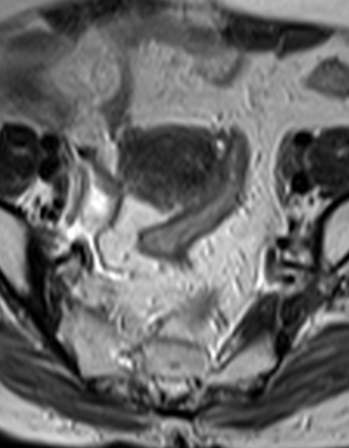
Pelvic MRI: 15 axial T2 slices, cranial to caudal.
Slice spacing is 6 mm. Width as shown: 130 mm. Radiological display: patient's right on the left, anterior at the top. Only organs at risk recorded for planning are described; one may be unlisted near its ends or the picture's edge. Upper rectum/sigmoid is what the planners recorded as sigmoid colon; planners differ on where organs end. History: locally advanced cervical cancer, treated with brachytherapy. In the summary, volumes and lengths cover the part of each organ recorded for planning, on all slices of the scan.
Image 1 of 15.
This slice includes the upper rectum/sigmoid. The upper rectum/sigmoid lies across the midline.
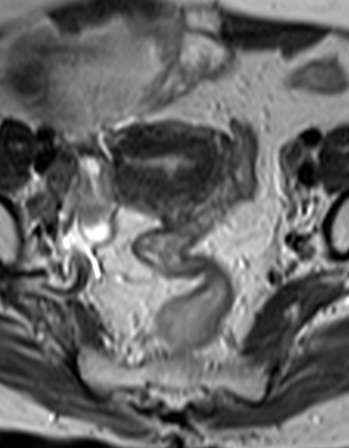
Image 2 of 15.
Organs at risk on this image: the upper rectum/sigmoid. The upper rectum/sigmoid is seen across the midline.
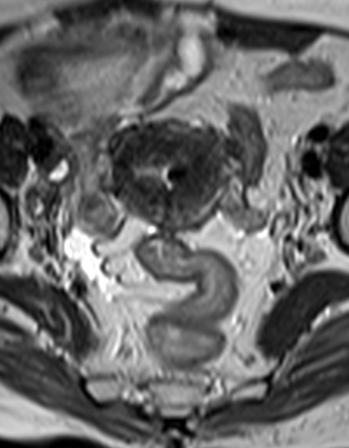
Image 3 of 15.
Organs at risk on this image: the upper rectum/sigmoid. The upper rectum/sigmoid lies across the midline.
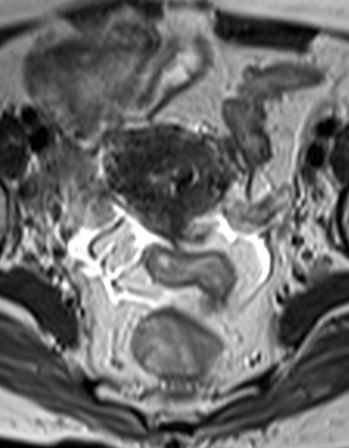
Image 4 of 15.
This slice includes the rectum and the upper rectum/sigmoid. The rectum is 3.4 x 2.7 cm in width and depth here. The upper rectum/sigmoid is seen across the midline.
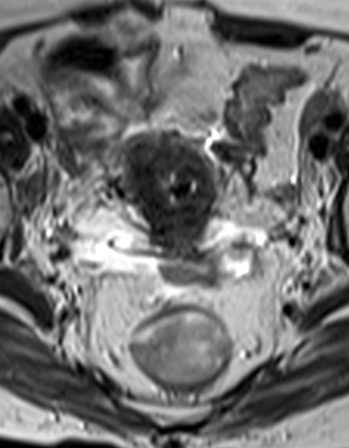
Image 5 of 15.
Organs at risk on this image: the bladder and the rectum. The bladder measures 1.3 x 0.8 cm (width x depth).
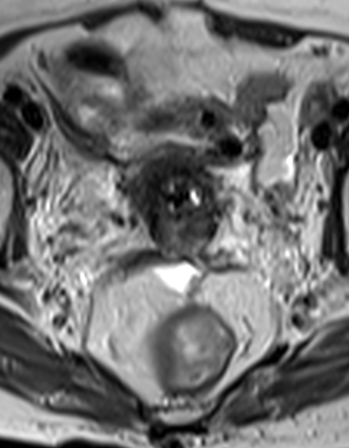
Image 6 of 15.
Organs at risk on this slice: the bladder and the rectum.
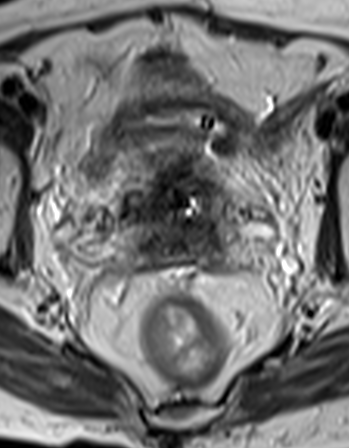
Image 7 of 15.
Organs at risk on this image: the bladder and the rectum.
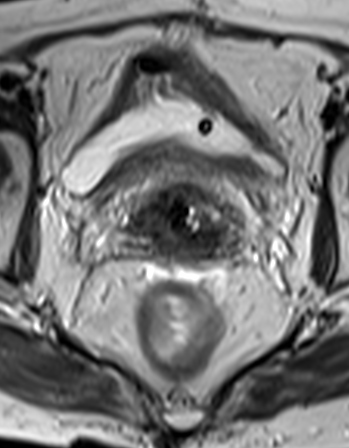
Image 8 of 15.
This slice includes the bladder and the rectum. The bladder and the rectum lie 41 mm apart at their closest.
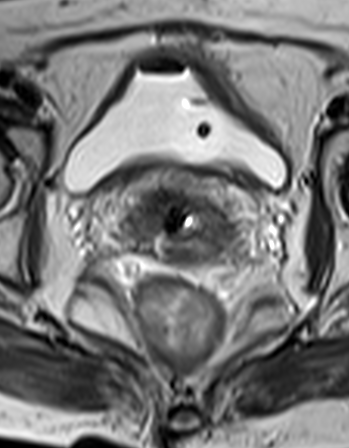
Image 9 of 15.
This slice includes the bladder and the rectum. The bladder measures 8.4 x 5.7 cm (width x depth).
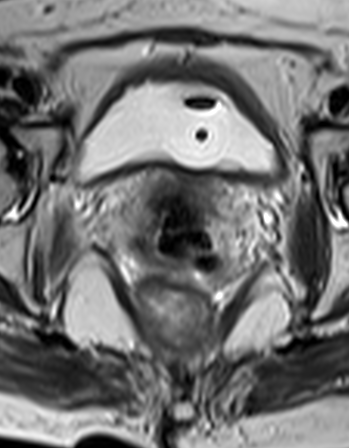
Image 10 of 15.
Organs at risk on this slice: the bladder and the rectum. The bladder is 8.2 x 5.0 cm in width and depth on this image. A gap of 39 mm separates the bladder from the rectum on this image.
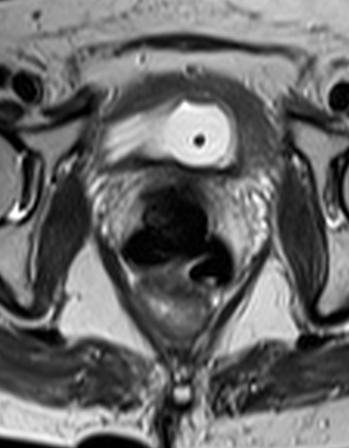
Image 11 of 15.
Organs at risk on this slice: the bladder and the rectum. The bladder measures 8.2 x 3.9 cm (width x depth).
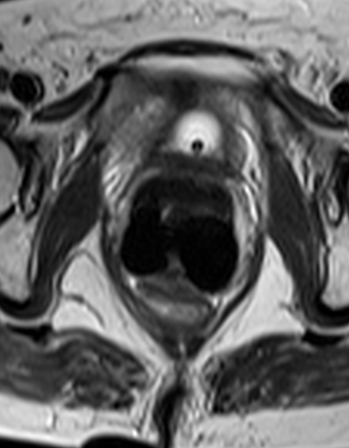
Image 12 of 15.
Organs at risk on this slice: the bladder and the rectum. The rectum is 2.9 x 1.7 cm in width and depth here. A gap of 46 mm separates the bladder from the rectum on this image.
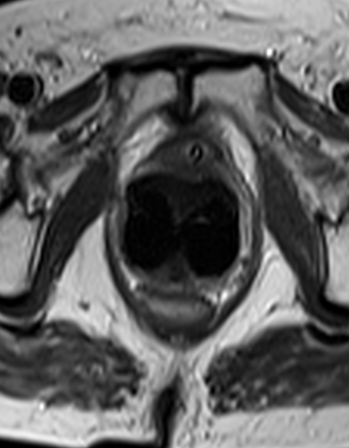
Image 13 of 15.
This slice includes the rectum. The rectum is 2.9 x 1.7 cm in width and depth here.
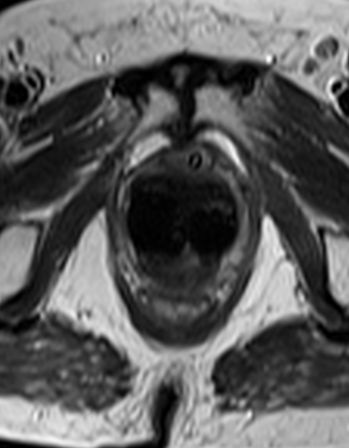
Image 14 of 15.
Organs at risk on this slice: the rectum.
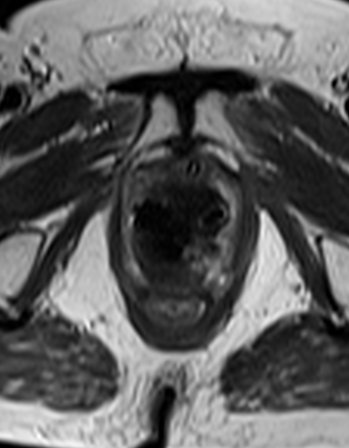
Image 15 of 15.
This slice includes the rectum.
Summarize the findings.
The bladder takes up about 79 mL and is 4.5 cm tall as recorded. Rectum, recorded part: about 42 mL over 6.9 cm. Upper rectum/sigmoid, recorded part: about 24 mL over 2.7 cm in height. The rectum is deepest on image 9 (36 mm front to back).